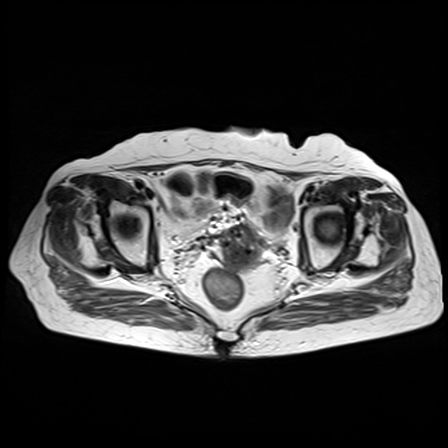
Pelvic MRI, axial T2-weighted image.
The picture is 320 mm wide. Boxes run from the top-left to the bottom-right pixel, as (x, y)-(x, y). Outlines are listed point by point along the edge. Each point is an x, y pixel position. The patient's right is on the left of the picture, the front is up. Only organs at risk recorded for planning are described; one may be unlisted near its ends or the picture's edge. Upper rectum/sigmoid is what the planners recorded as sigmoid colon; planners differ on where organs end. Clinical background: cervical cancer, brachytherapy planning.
This image is taken about 1.5 cm cranial to the center of the femoral heads. Organs at risk on this slice: the bladder, the rectum and both femoral heads. The bladder measures 18 x 14 mm (width x depth). The rectum is 29 x 32 mm in width and depth here. A gap of 38 mm separates the bladder from the rectum on this image.
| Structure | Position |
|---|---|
| bladder | outline (196, 198) (202, 198) (207, 200) (212, 200) (214, 202) (217, 206) (206, 214) (200, 216) (193, 209) (193, 200) |
| rectum | outline (212, 268) (234, 272) (242, 280) (242, 294) (230, 311) (220, 311) (205, 291) (203, 277) |
| right femoral head | outline (123, 219) (132, 219) (136, 223) (136, 227) (130, 233) (125, 233) (121, 228) (121, 221) |
| left femoral head | outline (328, 216) (338, 223) (338, 235) (332, 240) (326, 240) (318, 230) (318, 223) |